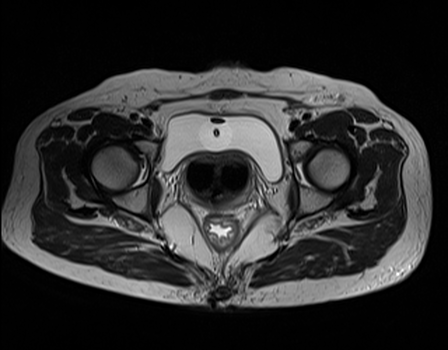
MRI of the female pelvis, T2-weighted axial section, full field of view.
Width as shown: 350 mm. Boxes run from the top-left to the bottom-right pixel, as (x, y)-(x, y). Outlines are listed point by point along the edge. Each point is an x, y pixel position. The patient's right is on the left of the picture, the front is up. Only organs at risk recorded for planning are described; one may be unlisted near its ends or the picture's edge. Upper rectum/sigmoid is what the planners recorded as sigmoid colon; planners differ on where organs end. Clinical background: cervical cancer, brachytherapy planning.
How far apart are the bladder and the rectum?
A gap of 40 mm separates the bladder from the rectum on this image.
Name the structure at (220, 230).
Rectum.
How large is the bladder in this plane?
The bladder is 94 x 56 mm in width and depth on this image.
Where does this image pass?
Level: about 1.5 cm cranial to the center of the femoral heads.
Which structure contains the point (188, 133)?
Bladder.
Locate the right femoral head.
Outline (104, 146) (122, 146) (135, 156) (137, 174) (132, 181) (125, 185) (109, 186) (95, 178) (91, 172) (91, 157).